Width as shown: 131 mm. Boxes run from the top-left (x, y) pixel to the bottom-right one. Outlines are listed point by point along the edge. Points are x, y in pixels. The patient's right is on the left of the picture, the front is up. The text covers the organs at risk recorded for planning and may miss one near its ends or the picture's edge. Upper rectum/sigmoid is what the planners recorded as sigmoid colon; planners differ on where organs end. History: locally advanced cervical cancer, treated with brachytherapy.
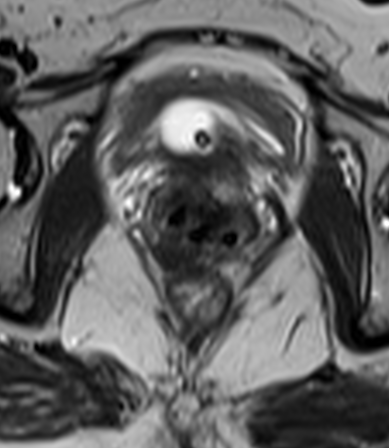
Pelvic MRI for brachytherapy planning, T2-weighted axial section.
This slice includes the bladder and the rectum. The bladder measures 61 x 36 mm (width x depth). The rectum is 20 x 20 mm in width and depth here. A gap of 39 mm separates the bladder from the rectum on this image.
Positions:
- Bladder: outline 180,67 221,70 266,84 290,115 290,156 283,163 262,163 232,156 163,152 128,170 115,170 111,152 132,94 142,84 170,77
- Rectum: outline 201,273 218,273 228,280 228,311 214,328 187,324 173,304 173,283